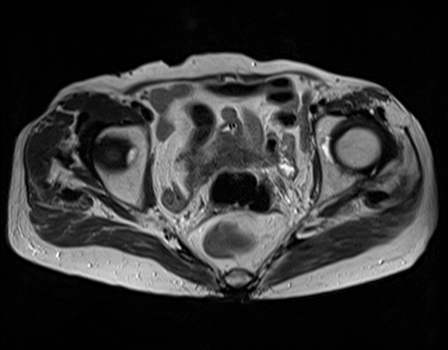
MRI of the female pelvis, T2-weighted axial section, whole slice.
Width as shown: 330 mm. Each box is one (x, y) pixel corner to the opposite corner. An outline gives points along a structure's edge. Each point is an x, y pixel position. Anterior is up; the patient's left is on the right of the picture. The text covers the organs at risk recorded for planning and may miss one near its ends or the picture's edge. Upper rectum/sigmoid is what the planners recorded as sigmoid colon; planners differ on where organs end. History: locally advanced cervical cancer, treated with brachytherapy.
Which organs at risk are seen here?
Organs at risk on this image: the urinary bladder, the rectum and the left femoral head.
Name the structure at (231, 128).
Urinary bladder.
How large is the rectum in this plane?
The rectum is 41 x 30 mm in width and depth here.
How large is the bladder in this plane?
The urinary bladder measures 16 x 25 mm (width x depth).
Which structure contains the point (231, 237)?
Rectum.
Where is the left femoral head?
Outline 354,126 370,129 380,140 380,151 363,165 347,167 336,156 336,143 347,130.